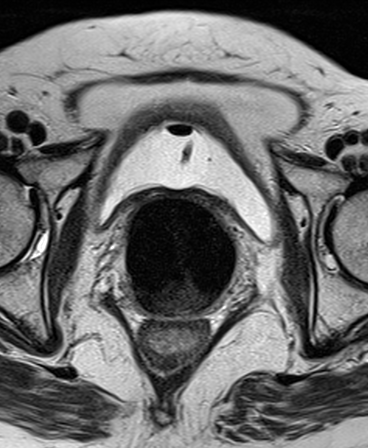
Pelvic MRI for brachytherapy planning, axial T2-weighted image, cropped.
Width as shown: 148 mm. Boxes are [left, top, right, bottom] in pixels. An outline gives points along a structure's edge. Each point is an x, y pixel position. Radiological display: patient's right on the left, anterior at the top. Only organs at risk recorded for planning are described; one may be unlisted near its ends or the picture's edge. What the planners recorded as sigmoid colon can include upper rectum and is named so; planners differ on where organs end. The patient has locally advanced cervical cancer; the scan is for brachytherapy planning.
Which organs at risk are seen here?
Organs at risk on this image: the bladder and the rectum.
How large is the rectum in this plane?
The rectum is 29 x 21 mm in width and depth here.
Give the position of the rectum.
Outline 157,319 167,322 206,319 210,324 204,347 190,363 178,370 156,367 145,356 140,345 140,325.
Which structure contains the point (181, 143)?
Bladder.
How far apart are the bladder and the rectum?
The bladder and the rectum lie 38 mm apart at their closest.